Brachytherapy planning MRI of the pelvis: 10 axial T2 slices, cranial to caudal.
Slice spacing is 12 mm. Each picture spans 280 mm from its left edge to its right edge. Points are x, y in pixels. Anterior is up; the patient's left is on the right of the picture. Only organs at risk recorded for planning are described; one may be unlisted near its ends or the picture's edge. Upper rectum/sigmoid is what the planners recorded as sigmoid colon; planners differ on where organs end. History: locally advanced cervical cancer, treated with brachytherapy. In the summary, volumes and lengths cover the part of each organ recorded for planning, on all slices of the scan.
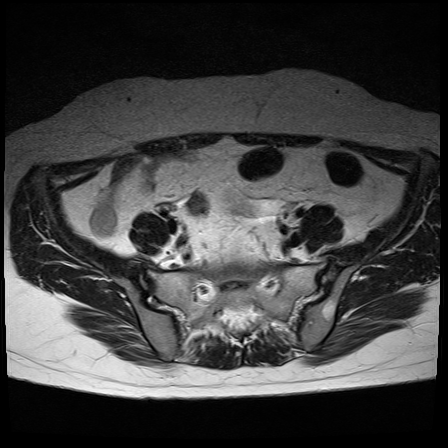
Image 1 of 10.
The slice passes about 8.5 cm cranial to the center of the femoral heads. Points: upper rectum/sigmoid colon (195, 212). The upper rectum/sigmoid colon lies to the patient's right of the midline.
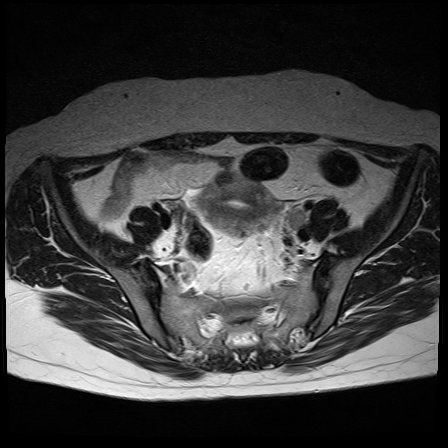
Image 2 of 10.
This image is taken about 7.5 cm cranial to the center of the femoral heads. Points: upper rectum/sigmoid colon (199, 244). The upper rectum/sigmoid colon is seen to the patient's right of the midline.
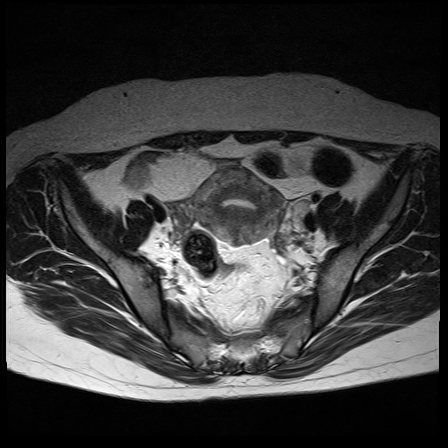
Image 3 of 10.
This image is taken about 6.5 cm cranial to the center of the femoral heads. Points: upper rectum/sigmoid colon (194, 247). The upper rectum/sigmoid colon is seen to the patient's right of the midline.
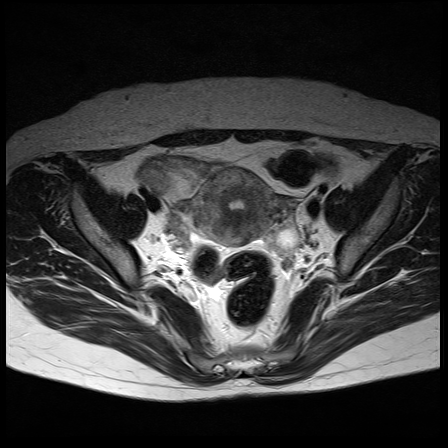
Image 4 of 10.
The slice passes about 5 cm cranial to the center of the femoral heads. Points: upper rectum/sigmoid colon (247, 304). The upper rectum/sigmoid colon lies across the midline.
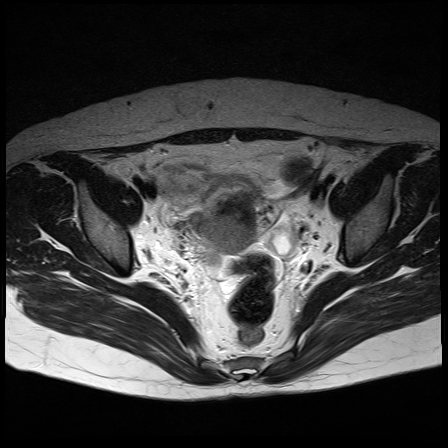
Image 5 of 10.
Level: about 4 cm cranial to the center of the femoral heads. Points: rectum (253, 307).
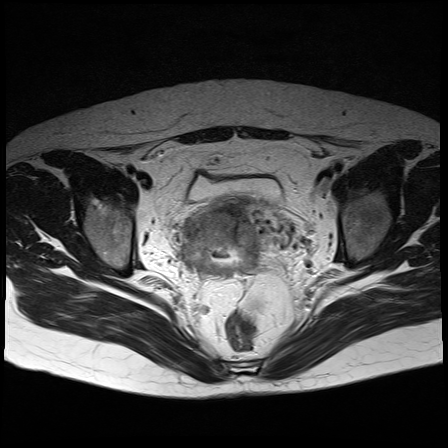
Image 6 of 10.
The slice passes about 2.5 cm cranial to the center of the femoral heads. Points: urinary bladder (267, 188), rectum (240, 332).
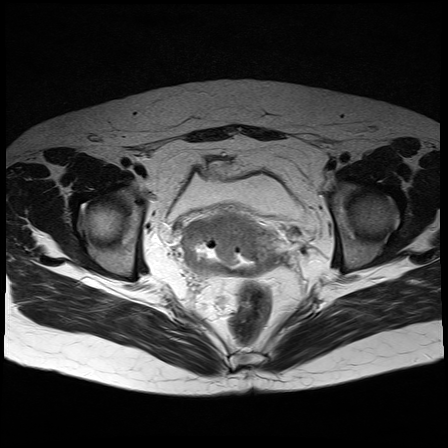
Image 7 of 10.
This image is taken about 1.5 cm above the center of the femoral heads. Points: urinary bladder (265, 192), rectum (245, 324), right femoral head (106, 219), left femoral head (369, 213).
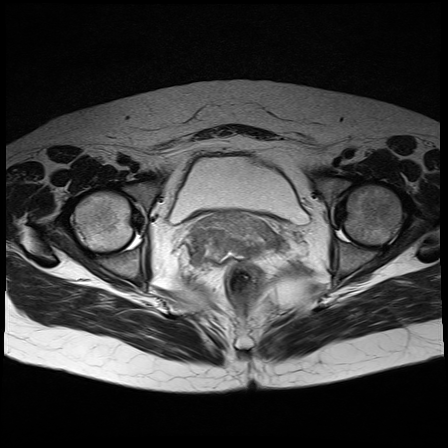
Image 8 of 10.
The slice passes near the center of the femoral heads. Points: urinary bladder (214, 181), rectum (246, 284), right femoral head (104, 221), left femoral head (373, 215).
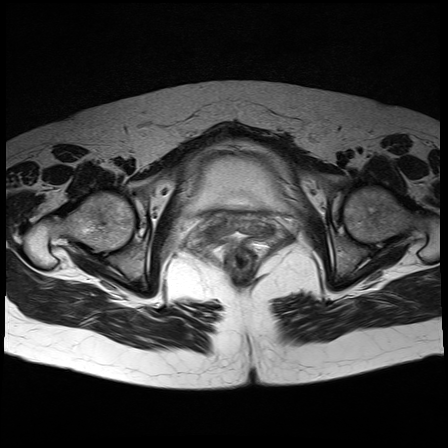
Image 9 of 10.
This image is taken about 1 cm caudal to the center of the femoral heads. Points: urinary bladder (234, 181), rectum (240, 266). The urinary bladder and the rectum lie 22 mm apart at their closest.
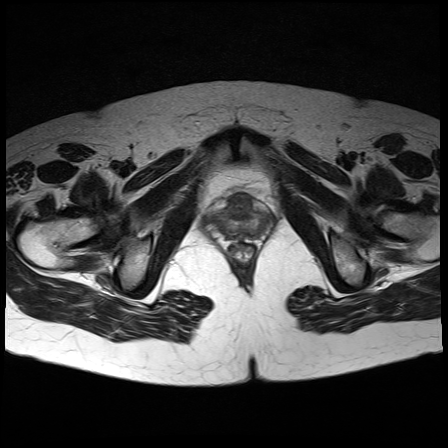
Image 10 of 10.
The slice passes about 2 cm caudal to the center of the femoral heads. Points: rectum (239, 254).
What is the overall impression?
- Urinary bladder, as recorded: about 85 mL, 4.8 cm tall.
- Rectum, recorded part: about 46 mL over 7.2 cm.
- Upper rectum/sigmoid colon, recorded part: about 37 mL over 4.8 cm in height.
- The rectum is deepest on image 5 (55 mm front to back).
- The femoral heads are widest near image 8.